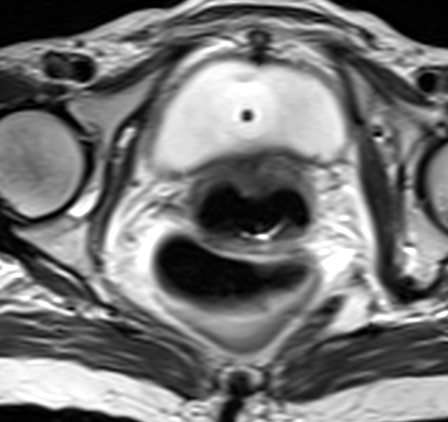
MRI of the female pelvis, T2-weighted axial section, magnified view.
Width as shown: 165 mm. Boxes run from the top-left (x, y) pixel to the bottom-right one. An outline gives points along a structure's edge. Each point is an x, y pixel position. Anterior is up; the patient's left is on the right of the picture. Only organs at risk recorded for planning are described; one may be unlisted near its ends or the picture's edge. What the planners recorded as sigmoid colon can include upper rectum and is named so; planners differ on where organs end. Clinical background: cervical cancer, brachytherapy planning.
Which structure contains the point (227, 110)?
Bladder.
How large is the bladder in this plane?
The bladder is 75 x 44 mm in width and depth on this image.
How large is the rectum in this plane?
The rectum is 64 x 45 mm in width and depth here.
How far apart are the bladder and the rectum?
The bladder and the rectum lie 20 mm apart at their closest.
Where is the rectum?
Box (151, 229) to (323, 351).